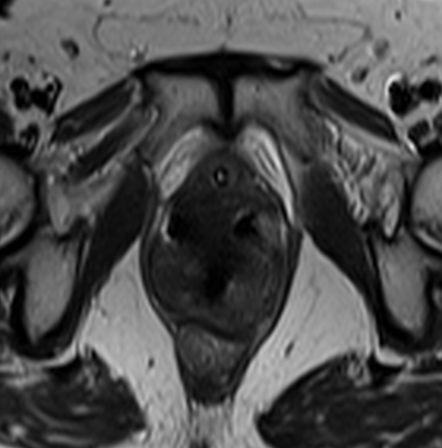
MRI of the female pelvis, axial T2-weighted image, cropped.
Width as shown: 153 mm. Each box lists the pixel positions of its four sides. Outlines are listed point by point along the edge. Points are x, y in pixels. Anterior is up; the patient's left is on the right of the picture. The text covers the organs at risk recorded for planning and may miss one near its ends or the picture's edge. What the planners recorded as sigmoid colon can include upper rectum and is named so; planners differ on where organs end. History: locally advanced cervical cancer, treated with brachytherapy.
This slice includes the rectum. The rectum measures 24 x 21 mm (width x depth).
Positions:
- Rectum: box left=177, top=319, right=245, bottom=378